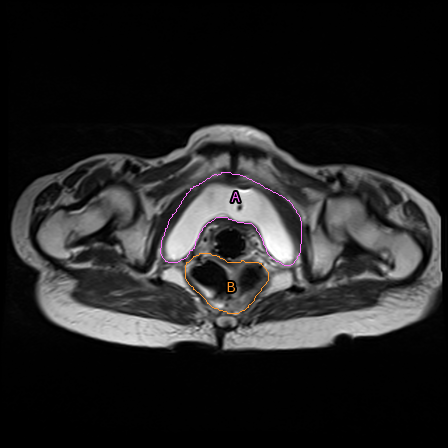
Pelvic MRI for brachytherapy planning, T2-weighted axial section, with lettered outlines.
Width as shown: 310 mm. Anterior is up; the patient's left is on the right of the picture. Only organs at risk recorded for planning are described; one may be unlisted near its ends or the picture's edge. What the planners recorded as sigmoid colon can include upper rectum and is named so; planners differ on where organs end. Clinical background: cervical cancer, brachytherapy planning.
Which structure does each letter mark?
A: urinary bladder
B: rectum
Level: about 1.5 cm caudal to the center of the femoral heads. The rectum is 58 x 42 mm in width and depth here. A gap of 3 mm separates the urinary bladder from the rectum on this image.